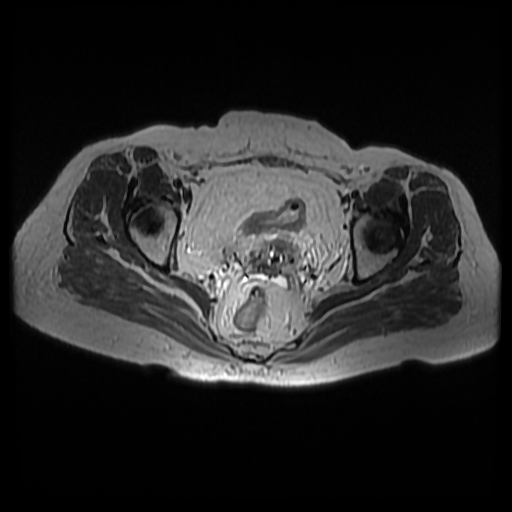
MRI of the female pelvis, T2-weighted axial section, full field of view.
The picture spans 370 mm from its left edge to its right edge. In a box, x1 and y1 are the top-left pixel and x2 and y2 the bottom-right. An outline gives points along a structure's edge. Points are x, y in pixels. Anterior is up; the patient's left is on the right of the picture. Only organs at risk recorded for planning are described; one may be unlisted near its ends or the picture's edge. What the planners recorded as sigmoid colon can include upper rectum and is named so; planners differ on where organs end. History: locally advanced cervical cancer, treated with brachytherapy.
The slice passes about 2 cm cranial to the center of the femoral heads. This slice includes the bladder and the rectum. The bladder is 5.0 x 2.6 cm in width and depth on this image. The rectum measures 2.2 x 3.3 cm (width x depth).
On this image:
- Bladder: outline 290,199 298,199 306,205 306,219 302,229 269,228 250,234 239,233 239,226 252,214 257,211 280,208
- Rectum: outline 255,285 263,288 264,290 262,309 253,327 243,329 238,327 235,323 236,314 249,298 249,292